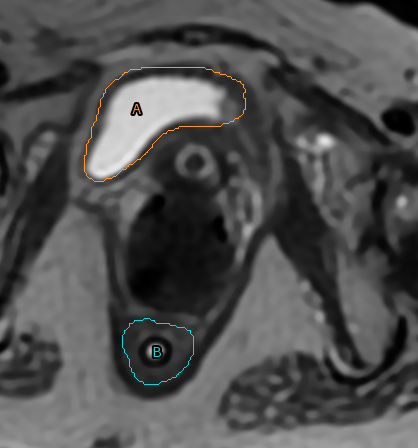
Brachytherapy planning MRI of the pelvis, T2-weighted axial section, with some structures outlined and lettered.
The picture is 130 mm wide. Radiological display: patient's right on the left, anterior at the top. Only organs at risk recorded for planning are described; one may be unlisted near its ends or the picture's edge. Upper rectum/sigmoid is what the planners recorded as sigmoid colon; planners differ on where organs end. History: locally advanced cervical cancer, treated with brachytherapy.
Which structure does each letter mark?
A: urinary bladder
B: rectum
The urinary bladder and the rectum lie 45 mm apart at their closest.